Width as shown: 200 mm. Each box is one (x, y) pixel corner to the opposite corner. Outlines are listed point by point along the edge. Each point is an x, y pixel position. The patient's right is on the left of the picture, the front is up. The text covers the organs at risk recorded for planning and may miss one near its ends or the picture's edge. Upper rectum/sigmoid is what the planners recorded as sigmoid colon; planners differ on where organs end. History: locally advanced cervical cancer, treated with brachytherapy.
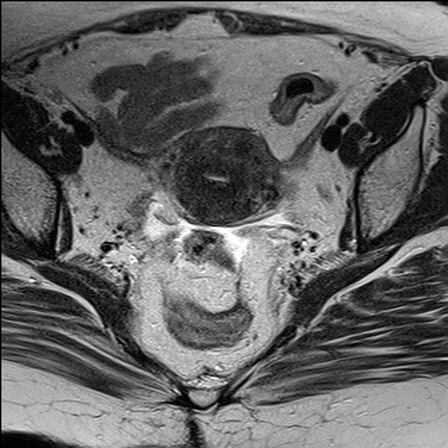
Pelvic MRI, axial T2-weighted image.
This image is taken about 3 cm above the center of the femoral heads. Organs at risk on this slice: the upper rectum/sigmoid colon. This slice cuts the upper rectum/sigmoid colon in two places.
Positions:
- Upper rectum/sigmoid colon (part 1): outline 177,300 210,315 223,315 240,305 248,315 248,324 240,338 231,343 196,347 181,342 168,325 168,307
- Upper rectum/sigmoid colon (part 2): outline 195,228 210,230 221,235 223,244 233,259 231,268 228,269 224,268 216,259 196,261 184,254 182,244 191,231